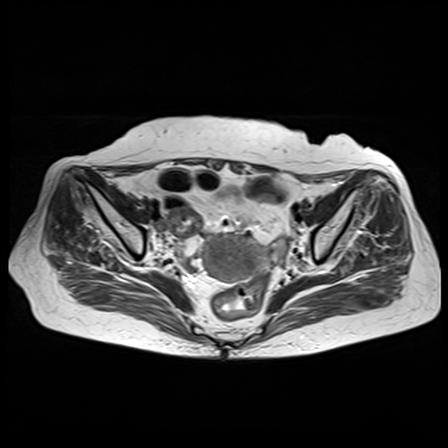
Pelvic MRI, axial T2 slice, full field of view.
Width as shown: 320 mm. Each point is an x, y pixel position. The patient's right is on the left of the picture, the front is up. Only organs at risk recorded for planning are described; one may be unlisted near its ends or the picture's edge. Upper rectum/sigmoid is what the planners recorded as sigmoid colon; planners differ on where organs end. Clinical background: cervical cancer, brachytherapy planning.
This image is taken about 4 cm cranial to the center of the femoral heads. The upper rectum/sigmoid is seen across the midline.
Structures:
- Upper rectum/sigmoid: (244, 301)